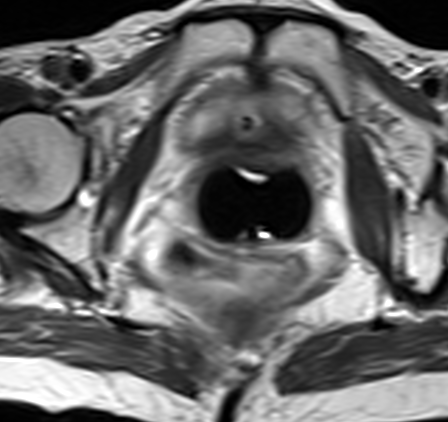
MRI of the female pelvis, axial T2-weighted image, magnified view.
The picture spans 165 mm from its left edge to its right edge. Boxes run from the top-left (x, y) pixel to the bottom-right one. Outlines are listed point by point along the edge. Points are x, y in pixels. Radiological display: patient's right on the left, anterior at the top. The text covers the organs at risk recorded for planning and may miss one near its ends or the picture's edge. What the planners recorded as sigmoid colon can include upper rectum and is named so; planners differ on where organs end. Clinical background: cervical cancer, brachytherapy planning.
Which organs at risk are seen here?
Organs at risk on this image: the bladder and the rectum.
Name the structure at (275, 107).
Bladder.
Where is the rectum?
Box (159, 235) to (312, 332).
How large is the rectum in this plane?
The rectum is 57 x 36 mm in width and depth here.
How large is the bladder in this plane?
The bladder is 46 x 22 mm in width and depth on this image.